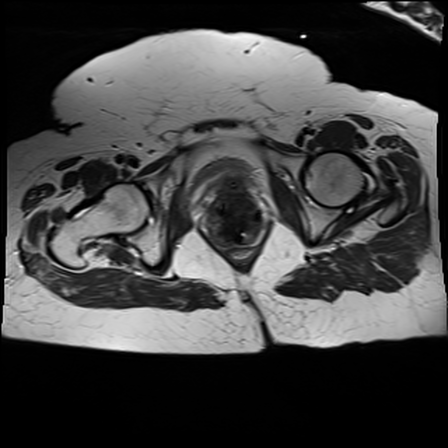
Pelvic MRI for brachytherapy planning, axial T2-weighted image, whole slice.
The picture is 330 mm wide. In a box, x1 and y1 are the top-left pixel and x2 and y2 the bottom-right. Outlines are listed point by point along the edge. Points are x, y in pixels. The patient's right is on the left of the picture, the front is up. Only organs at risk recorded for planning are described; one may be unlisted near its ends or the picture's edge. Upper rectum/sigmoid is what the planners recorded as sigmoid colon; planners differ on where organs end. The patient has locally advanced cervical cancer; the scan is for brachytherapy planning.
This image is taken about 1 cm below the center of the femoral heads. Organs at risk on this slice: the bladder, the rectum and the left femoral head. The bladder measures 4.4 x 3.2 cm (width x depth). The rectum measures 2.4 x 1.6 cm (width x depth). The bladder and the rectum lie 41 mm apart at their closest.
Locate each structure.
The bladder occupies outline 220,160 242,161 248,171 244,175 220,181 199,200 191,200 191,186 199,170.
The rectum is seen at outline 228,248 235,248 240,252 247,248 251,248 254,249 255,255 247,268 238,269 224,255 226,249.
The left femoral head is seen at outline 326,151 342,153 350,157 363,172 363,182 360,188 340,203 332,206 324,205 314,199 305,188 305,172 308,167 314,160.